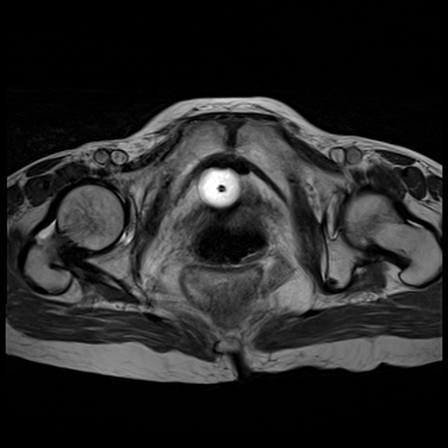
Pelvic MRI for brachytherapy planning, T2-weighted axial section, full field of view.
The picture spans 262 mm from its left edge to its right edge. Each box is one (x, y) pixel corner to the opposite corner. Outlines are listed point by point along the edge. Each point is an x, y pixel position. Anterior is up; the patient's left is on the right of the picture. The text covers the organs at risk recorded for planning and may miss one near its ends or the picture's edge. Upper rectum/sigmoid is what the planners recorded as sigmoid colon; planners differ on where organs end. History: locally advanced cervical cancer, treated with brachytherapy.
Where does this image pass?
This image is taken about 1 cm caudal to the center of the femoral heads.
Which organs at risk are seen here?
This slice includes the urinary bladder and the rectum.
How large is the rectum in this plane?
The rectum is 45 x 26 mm in width and depth here.
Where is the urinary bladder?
Box (172, 153) to (287, 227).
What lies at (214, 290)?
Rectum.